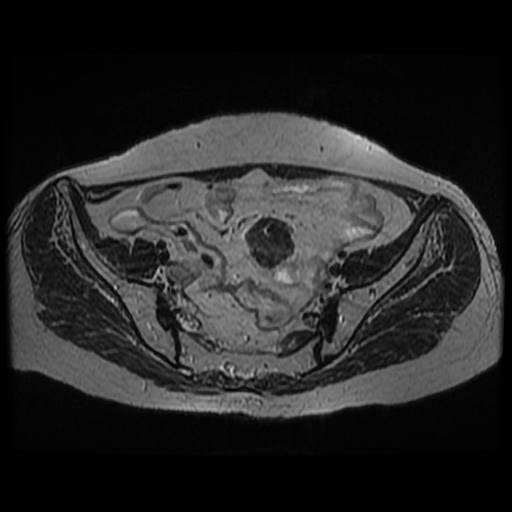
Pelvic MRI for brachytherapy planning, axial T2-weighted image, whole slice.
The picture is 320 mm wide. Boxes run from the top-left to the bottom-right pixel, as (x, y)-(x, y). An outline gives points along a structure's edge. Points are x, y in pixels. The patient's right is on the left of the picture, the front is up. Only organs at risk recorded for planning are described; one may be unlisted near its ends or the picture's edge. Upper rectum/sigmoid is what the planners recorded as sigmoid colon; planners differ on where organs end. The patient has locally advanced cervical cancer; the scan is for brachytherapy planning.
Level: about 6 cm cranial to the center of the femoral heads. Organs at risk on this image: the upper rectum/sigmoid. The upper rectum/sigmoid lies across the midline.
[{"name": "upper rectum/sigmoid", "at": "outline (247, 278) (253, 279) (261, 289) (272, 291) (291, 305) (293, 318) (288, 324) (280, 328) (264, 330) (257, 325) (254, 314) (236, 302) (229, 286) (233, 282) (238, 283)"}]